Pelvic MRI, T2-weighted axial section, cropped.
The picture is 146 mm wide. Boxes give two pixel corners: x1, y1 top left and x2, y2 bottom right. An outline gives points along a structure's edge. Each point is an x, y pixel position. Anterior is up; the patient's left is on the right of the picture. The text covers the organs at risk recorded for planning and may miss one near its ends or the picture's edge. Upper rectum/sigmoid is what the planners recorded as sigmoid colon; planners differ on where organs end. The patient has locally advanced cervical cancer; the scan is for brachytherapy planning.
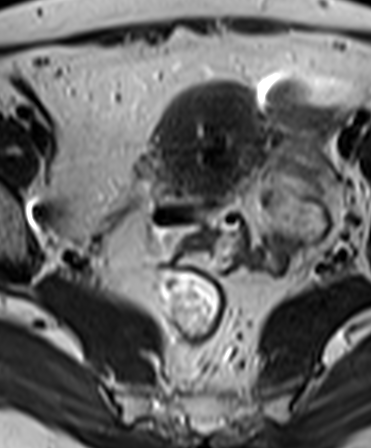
The upper rectum/sigmoid colon is seen across the midline.
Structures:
- Upper rectum/sigmoid colon: outline 170,202 227,205 252,233 252,252 221,278 224,316 205,338 182,338 173,329 154,281 151,217